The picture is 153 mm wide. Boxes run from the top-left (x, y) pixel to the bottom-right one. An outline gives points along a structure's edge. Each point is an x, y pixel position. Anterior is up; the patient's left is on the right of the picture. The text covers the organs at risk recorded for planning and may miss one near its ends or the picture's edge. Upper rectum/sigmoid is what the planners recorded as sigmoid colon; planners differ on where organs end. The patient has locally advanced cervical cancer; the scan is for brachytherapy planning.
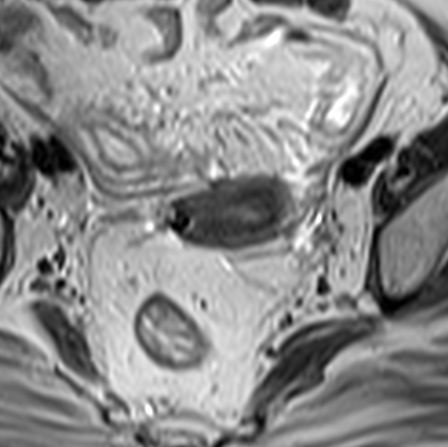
Pelvic MRI, axial T2 slice.
The rectum is 2.4 x 2.5 cm in width and depth here.
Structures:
- Rectum: outline 155,297 184,308 198,326 206,341 198,363 176,366 155,359 140,333 140,311